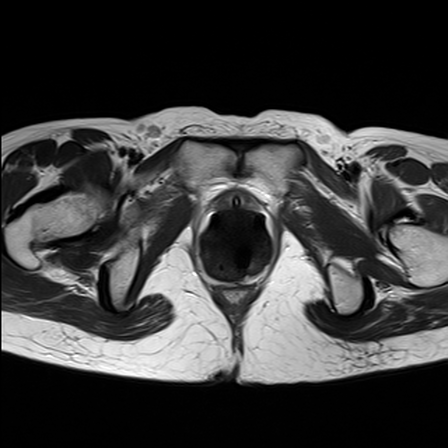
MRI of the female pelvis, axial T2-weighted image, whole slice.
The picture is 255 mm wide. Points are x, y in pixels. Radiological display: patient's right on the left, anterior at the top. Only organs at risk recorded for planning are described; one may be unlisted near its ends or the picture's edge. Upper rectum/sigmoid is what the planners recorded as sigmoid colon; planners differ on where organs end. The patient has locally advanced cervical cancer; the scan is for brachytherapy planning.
The slice passes about 2.5 cm caudal to the center of the femoral heads. The rectum measures 1.9 x 1.1 cm (width x depth).
[{"name": "rectum", "at": "(230, 297)"}]